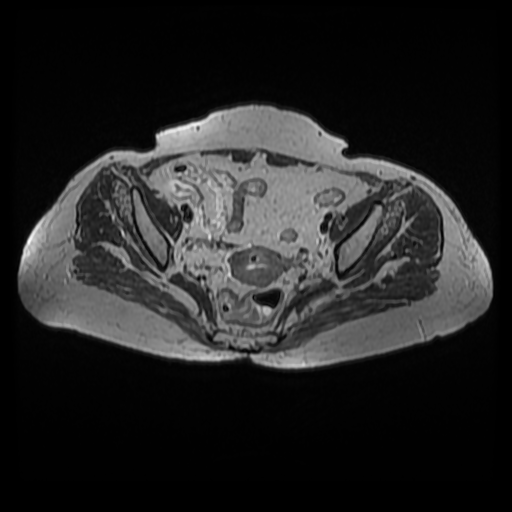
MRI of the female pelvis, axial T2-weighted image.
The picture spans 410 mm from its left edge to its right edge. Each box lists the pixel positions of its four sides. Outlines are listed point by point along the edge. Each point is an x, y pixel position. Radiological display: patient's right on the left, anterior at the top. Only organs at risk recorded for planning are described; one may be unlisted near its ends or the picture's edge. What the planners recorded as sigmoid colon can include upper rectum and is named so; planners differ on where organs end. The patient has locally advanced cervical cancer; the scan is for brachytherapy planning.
The slice passes about 4 cm above the center of the femoral heads. Organs at risk on this image: the upper rectum/sigmoid colon. The upper rectum/sigmoid colon lies across the midline.
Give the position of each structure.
The upper rectum/sigmoid colon occupies outline (272, 285) (279, 286) (285, 293) (279, 312) (272, 321) (263, 326) (244, 326) (224, 320) (216, 304) (219, 291) (230, 291) (240, 298).